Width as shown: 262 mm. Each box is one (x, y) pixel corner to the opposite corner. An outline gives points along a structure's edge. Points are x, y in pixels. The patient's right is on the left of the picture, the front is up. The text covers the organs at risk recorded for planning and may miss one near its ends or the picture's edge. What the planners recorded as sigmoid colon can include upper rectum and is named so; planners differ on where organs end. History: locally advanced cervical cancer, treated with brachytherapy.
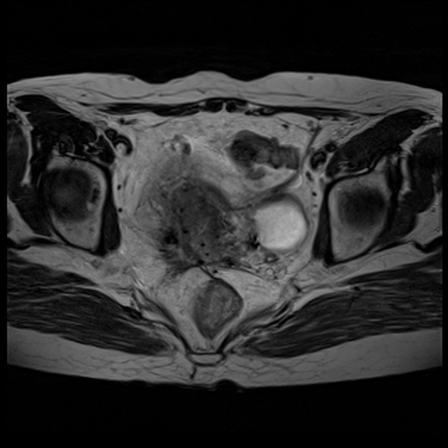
Brachytherapy planning MRI of the pelvis, T2-weighted axial section.
The slice passes about 2 cm above the center of the femoral heads. The bladder is 3.4 x 3.2 cm in width and depth on this image. The rectum measures 2.9 x 3.4 cm (width x depth).
The bladder is seen at box (249, 197) to (307, 251).
The rectum occupies box (195, 279) to (243, 335).
Right femoral head: box (45, 169) to (96, 217).
Left femoral head: box (337, 185) to (385, 229).